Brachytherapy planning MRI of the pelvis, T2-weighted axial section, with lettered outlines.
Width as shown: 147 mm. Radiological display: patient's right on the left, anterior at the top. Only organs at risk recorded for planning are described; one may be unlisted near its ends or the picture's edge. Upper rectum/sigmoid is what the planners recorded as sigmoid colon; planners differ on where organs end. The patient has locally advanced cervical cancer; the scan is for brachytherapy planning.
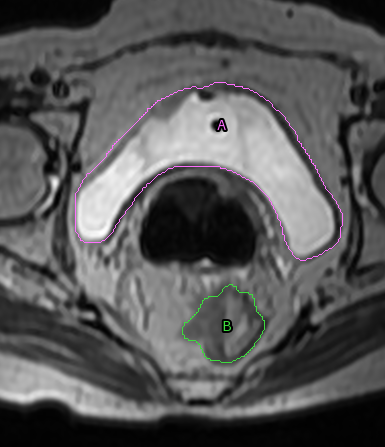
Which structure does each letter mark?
A: urinary bladder
B: rectum
The rectum is 3.2 x 3.0 cm in width and depth here. A gap of 22 mm separates the urinary bladder from the rectum on this image.